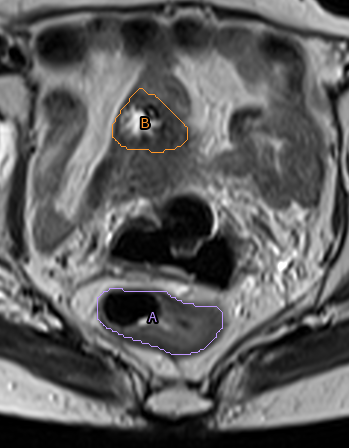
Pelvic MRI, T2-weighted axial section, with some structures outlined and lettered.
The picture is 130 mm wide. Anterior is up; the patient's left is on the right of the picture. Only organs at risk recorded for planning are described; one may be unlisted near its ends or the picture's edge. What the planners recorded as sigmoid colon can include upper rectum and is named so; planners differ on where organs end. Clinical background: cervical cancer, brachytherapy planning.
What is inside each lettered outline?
A: rectum
B: urinary bladder
The urinary bladder measures 28 x 24 mm (width x depth). The rectum measures 47 x 25 mm (width x depth).